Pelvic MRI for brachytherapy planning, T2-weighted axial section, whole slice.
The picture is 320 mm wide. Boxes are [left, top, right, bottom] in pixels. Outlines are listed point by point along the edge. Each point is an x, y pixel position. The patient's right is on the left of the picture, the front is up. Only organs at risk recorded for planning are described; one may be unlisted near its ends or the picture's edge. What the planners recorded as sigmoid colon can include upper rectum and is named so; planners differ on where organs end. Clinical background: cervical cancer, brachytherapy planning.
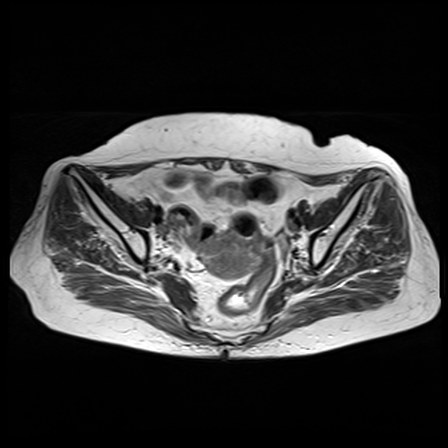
This image is taken about 4.5 cm above the center of the femoral heads. Organs at risk on this slice: the upper rectum/sigmoid.
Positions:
- Upper rectum/sigmoid: outline 237,210 248,212 258,221 265,237 272,242 273,279 263,290 259,300 249,310 237,314 224,314 219,310 219,300 234,286 245,286 248,279 263,265 262,255 240,242 231,233 230,217